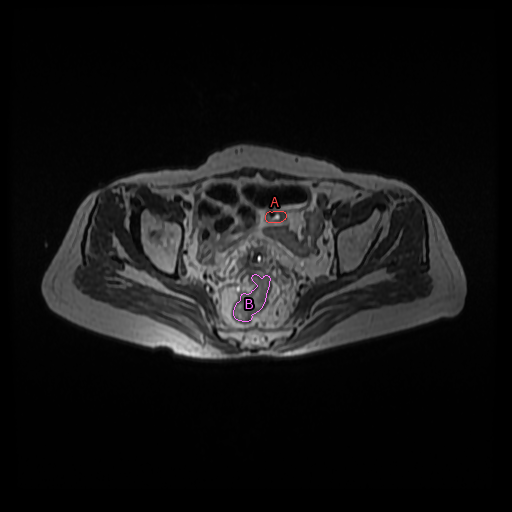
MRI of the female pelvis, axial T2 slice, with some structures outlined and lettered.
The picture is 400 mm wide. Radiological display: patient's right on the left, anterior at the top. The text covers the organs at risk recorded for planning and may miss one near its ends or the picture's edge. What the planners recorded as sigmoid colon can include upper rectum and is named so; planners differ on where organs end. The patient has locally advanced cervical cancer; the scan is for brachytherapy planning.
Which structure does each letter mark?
A: urinary bladder
B: upper rectum/sigmoid colon
The slice passes about 2.5 cm above the center of the femoral heads. The upper rectum/sigmoid colon is seen across the midline.